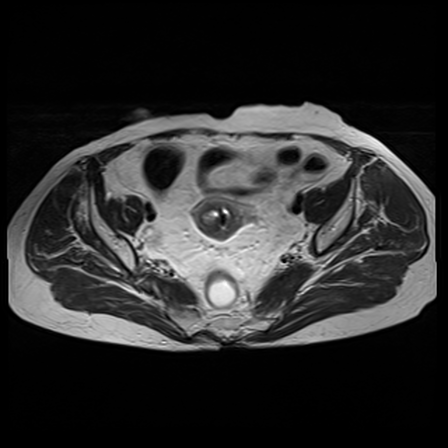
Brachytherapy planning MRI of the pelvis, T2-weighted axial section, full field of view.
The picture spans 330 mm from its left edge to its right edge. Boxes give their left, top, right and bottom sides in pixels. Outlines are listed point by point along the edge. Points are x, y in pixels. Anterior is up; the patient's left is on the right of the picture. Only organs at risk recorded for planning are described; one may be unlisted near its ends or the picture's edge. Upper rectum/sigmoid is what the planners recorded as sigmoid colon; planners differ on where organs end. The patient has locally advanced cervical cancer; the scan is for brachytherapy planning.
Level: about 5 cm above the center of the femoral heads. The rectum is 2.4 x 3.0 cm in width and depth here.
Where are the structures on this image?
The rectum is seen at outline (219, 269) (224, 269) (237, 284) (237, 296) (234, 301) (224, 308) (213, 307) (206, 297) (206, 280) (214, 270).